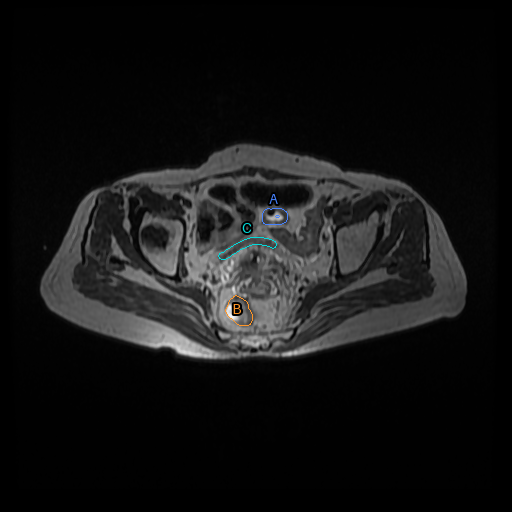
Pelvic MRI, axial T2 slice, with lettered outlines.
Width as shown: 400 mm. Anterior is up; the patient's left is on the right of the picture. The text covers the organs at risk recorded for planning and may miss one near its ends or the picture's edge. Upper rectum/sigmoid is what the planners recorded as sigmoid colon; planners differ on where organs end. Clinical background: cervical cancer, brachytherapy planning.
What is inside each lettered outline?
A: bladder
B: rectum
C: bladder
This image is taken about 2.5 cm cranial to the center of the femoral heads. The bladder appears as two separate parts on this slice.